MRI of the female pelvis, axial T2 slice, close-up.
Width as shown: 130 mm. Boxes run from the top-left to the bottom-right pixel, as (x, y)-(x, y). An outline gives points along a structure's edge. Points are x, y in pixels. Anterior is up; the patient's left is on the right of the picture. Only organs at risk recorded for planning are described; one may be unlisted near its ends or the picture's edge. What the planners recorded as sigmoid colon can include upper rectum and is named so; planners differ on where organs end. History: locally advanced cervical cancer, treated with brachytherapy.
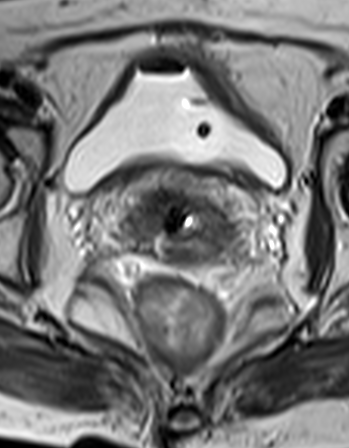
The urinary bladder is 8.4 x 5.7 cm in width and depth on this image.
Urinary bladder: box (65, 47)-(291, 198).
The rectum occupies box (134, 276)-(226, 372).